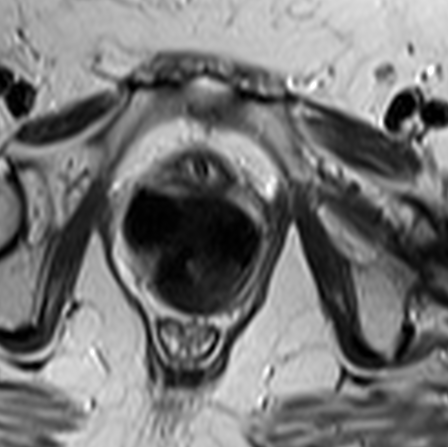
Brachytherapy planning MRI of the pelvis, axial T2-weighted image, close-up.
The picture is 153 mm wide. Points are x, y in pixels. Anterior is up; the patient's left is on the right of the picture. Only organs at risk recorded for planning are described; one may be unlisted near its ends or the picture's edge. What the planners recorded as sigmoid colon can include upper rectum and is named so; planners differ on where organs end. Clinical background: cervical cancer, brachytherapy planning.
The rectum is 20 x 15 mm in width and depth here.
Rectum: (180, 341).